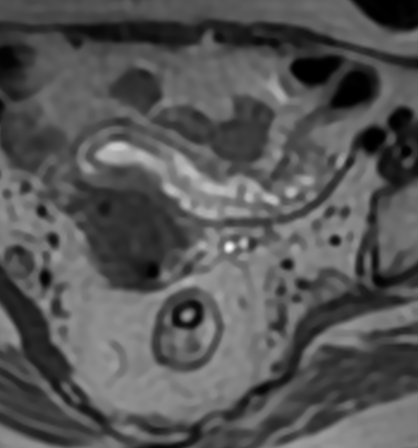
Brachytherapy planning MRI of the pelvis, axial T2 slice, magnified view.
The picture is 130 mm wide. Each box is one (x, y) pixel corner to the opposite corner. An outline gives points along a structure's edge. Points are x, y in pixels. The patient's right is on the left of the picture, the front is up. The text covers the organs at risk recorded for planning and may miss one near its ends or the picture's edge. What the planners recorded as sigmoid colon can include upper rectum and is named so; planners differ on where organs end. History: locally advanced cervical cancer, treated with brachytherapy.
The rectum measures 21 x 24 mm (width x depth).
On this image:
- Rectum: outline 187,287 204,290 213,297 221,314 221,333 201,361 170,364 161,359 156,350 156,326 168,302